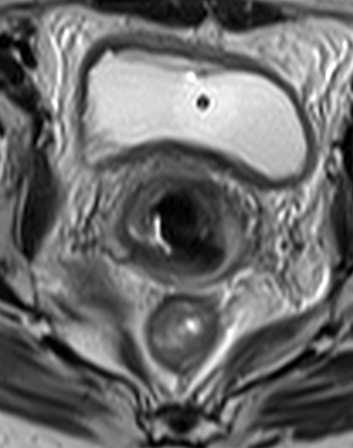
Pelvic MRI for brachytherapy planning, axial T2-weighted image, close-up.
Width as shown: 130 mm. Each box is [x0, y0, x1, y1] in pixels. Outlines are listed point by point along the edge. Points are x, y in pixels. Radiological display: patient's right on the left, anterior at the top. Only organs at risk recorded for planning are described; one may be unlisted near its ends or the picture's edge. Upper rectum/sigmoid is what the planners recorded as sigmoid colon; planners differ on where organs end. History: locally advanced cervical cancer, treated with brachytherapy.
This slice includes the bladder and the rectum. The bladder is 8.6 x 5.5 cm in width and depth on this image. The rectum measures 2.8 x 3.0 cm (width x depth).
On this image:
- Bladder: box [78, 37, 312, 186]
- Rectum: box [146, 292, 220, 373]